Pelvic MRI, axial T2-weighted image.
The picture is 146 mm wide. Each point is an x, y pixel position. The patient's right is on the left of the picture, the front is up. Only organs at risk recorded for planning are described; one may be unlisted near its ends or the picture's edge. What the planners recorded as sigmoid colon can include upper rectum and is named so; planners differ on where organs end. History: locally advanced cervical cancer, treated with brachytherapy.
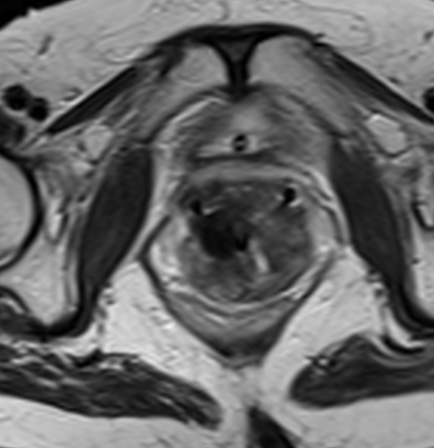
Organs at risk on this slice: the urinary bladder and the rectum. The urinary bladder is 2.9 x 1.8 cm in width and depth on this image. The rectum is 4.0 x 1.4 cm in width and depth here.
Urinary bladder: (241, 130).
The rectum lies at (222, 324).